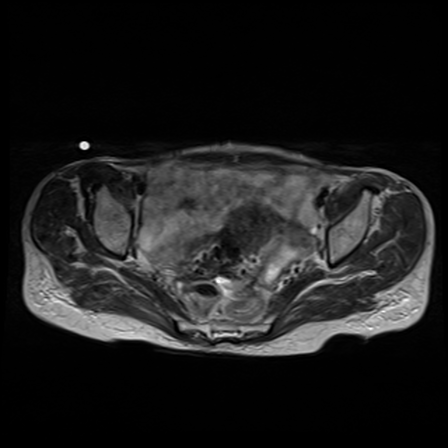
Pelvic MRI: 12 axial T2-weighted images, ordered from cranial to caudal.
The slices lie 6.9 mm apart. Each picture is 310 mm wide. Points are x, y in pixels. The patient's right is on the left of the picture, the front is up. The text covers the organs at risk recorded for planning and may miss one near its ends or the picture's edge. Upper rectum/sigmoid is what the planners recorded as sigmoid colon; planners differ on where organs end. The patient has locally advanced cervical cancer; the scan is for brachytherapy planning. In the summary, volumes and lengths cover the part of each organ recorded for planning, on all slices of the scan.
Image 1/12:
Level: about 3.5 cm above the center of the femoral heads. Points: upper rectum/sigmoid (219, 298). The upper rectum/sigmoid lies across the midline.
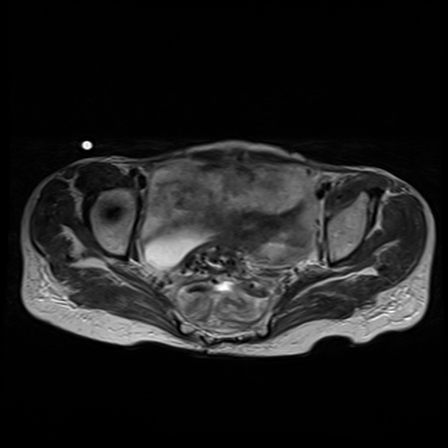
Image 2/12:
This image is taken about 2.5 cm cranial to the center of the femoral heads. Points: urinary bladder (167, 249), upper rectum/sigmoid (230, 300). The urinary bladder measures 54 x 33 mm (width x depth). The upper rectum/sigmoid lies across the midline.
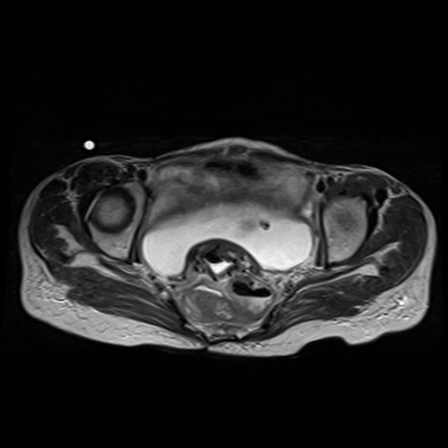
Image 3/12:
This image is taken about 2 cm above the center of the femoral heads. Points: urinary bladder (277, 238), upper rectum/sigmoid (245, 298), right femoral head (112, 209). The upper rectum/sigmoid is seen across the midline. The upper rectum/sigmoid lies 8 mm from the urinary bladder.
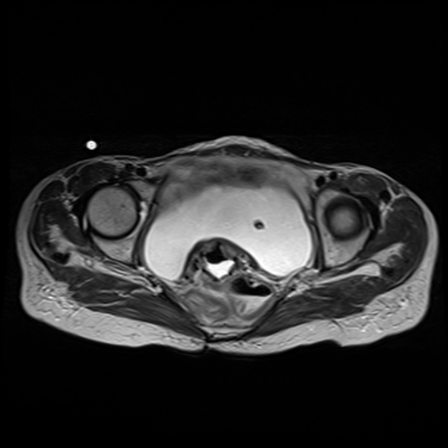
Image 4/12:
The slice passes about 1 cm above the center of the femoral heads. Points: urinary bladder (268, 224), upper rectum/sigmoid (242, 297), right femoral head (111, 212), left femoral head (345, 220). The upper rectum/sigmoid is seen across the midline. The upper rectum/sigmoid comes within 6 mm of the urinary bladder.
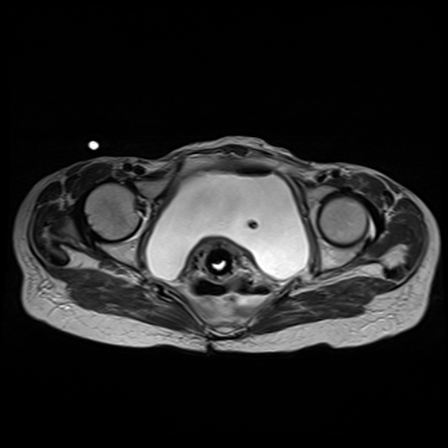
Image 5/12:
The slice passes about 0.5 cm cranial to the center of the femoral heads. Points: urinary bladder (255, 206), rectum (238, 297), right femoral head (109, 210), left femoral head (343, 220).
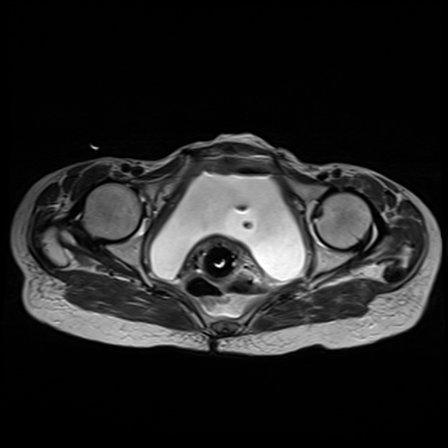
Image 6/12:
Level: near the center of the femoral heads. Points: urinary bladder (247, 206), rectum (233, 300), right femoral head (112, 212), left femoral head (343, 219).
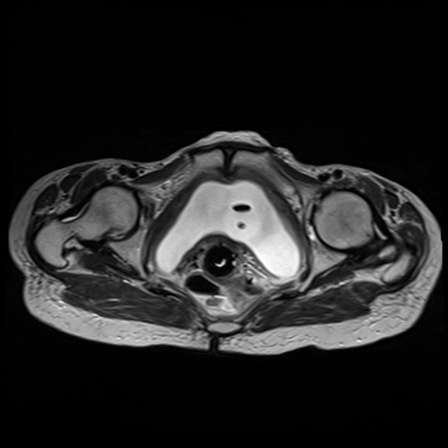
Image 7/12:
This image is taken about 1 cm caudal to the center of the femoral heads. Points: urinary bladder (241, 210), rectum (224, 300), left femoral head (343, 220). The urinary bladder and the rectum lie 10 mm apart at their closest.
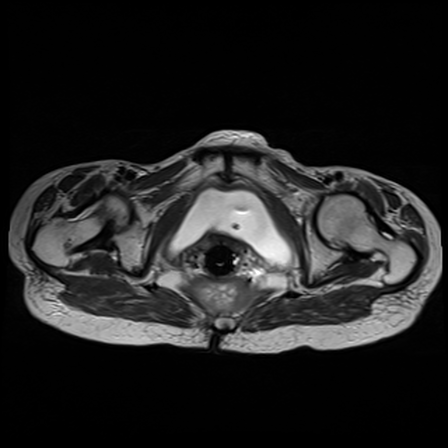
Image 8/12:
The slice passes about 1.5 cm caudal to the center of the femoral heads. Points: urinary bladder (241, 213), rectum (217, 294).
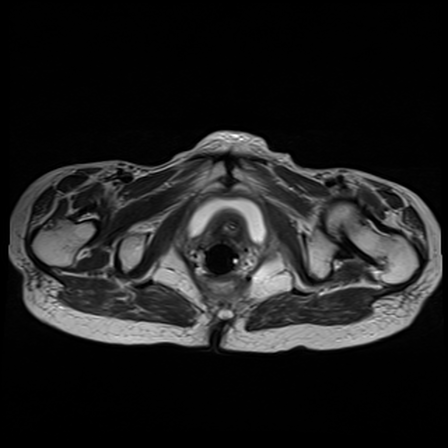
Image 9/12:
The slice passes about 2 cm caudal to the center of the femoral heads. Points: urinary bladder (245, 209), rectum (221, 286).
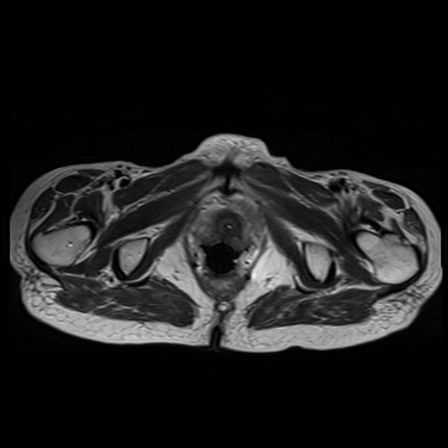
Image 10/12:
Level: about 3 cm caudal to the center of the femoral heads. Points: rectum (223, 287).
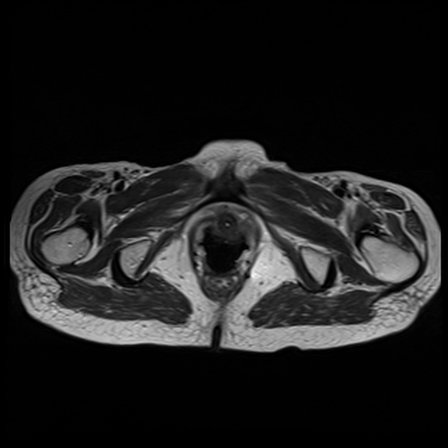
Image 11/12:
This image is taken about 3.5 cm caudal to the center of the femoral heads. Points: rectum (219, 287).
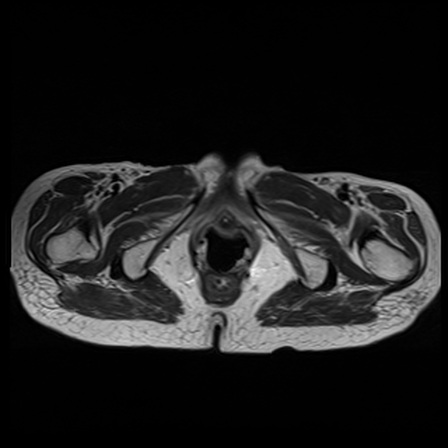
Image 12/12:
The slice passes about 4.5 cm below the center of the femoral heads. Points: rectum (217, 287). The rectum measures 24 x 21 mm (width x depth).
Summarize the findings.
- Urinary bladder, as recorded: about 212 mL, 5.9 cm tall.
- The recorded part of the rectum is 5.5 cm tall, about 38 mL.
- Upper rectum/sigmoid, recorded part: about 47 mL over 3.1 cm in height.
- The rectum is deepest on image 6 (34 mm front to back).
- The femoral heads are widest near image 6.